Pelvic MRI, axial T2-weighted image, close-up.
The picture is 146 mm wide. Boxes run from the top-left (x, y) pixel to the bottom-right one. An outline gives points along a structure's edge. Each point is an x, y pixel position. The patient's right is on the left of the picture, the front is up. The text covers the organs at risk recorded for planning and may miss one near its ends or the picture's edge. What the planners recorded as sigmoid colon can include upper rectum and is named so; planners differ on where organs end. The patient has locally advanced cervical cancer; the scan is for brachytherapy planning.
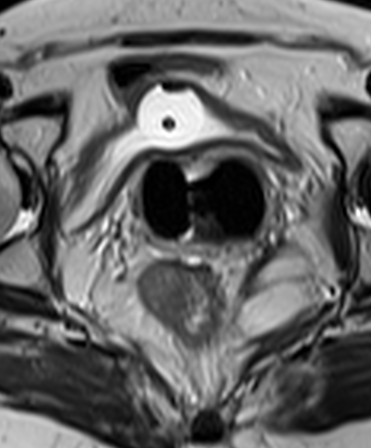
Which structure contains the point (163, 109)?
Urinary bladder.
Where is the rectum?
Outline 154,259 205,262 221,275 224,310 214,332 202,345 186,342 141,303 138,278 141,268.
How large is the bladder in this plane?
The urinary bladder measures 9.5 x 6.9 cm (width x depth).
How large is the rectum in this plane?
The rectum is 3.5 x 3.5 cm in width and depth here.
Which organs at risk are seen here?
This slice includes the urinary bladder and the rectum.